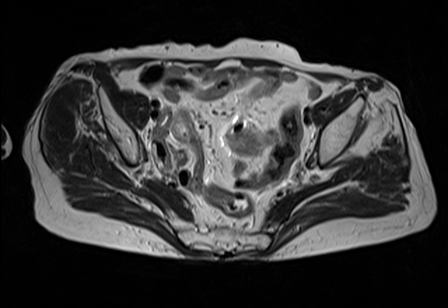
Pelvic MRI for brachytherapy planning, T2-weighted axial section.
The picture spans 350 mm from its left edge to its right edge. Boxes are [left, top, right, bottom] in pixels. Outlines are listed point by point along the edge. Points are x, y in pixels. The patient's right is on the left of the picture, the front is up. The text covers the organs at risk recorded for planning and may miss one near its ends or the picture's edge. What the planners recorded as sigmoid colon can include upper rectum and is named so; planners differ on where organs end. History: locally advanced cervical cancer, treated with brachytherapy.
Level: about 4.5 cm above the center of the femoral heads. Organs at risk on this image: the upper rectum/sigmoid colon. The upper rectum/sigmoid colon lies across the midline.
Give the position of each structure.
The upper rectum/sigmoid colon occupies outline 199,160 203,161 203,175 199,184 219,186 231,193 247,193 251,198 251,213 248,216 230,216 200,199 191,189 191,178.